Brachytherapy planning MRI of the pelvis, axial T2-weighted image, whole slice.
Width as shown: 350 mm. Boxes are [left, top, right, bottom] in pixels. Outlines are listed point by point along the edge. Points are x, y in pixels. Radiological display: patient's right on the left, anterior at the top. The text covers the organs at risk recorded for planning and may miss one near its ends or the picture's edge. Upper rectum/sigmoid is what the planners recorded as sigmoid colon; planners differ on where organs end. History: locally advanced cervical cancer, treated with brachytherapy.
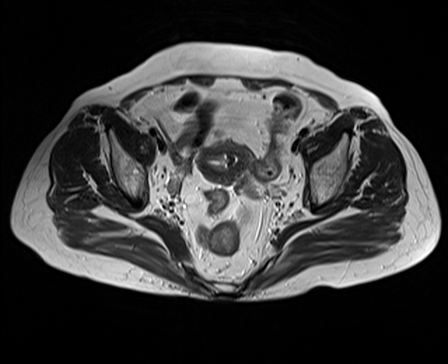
This image is taken about 3.5 cm above the center of the femoral heads. The upper rectum/sigmoid is seen to the patient's right of the midline.
The urinary bladder occupies box [214, 129, 222, 136].
The rectum occupies outline 223,221 234,221 238,226 238,244 228,255 220,255 198,241 200,227 212,230.
The upper rectum/sigmoid is seen at outline 216,188 220,188 227,193 227,203 217,212 213,213 210,210 212,202 205,193 207,191.